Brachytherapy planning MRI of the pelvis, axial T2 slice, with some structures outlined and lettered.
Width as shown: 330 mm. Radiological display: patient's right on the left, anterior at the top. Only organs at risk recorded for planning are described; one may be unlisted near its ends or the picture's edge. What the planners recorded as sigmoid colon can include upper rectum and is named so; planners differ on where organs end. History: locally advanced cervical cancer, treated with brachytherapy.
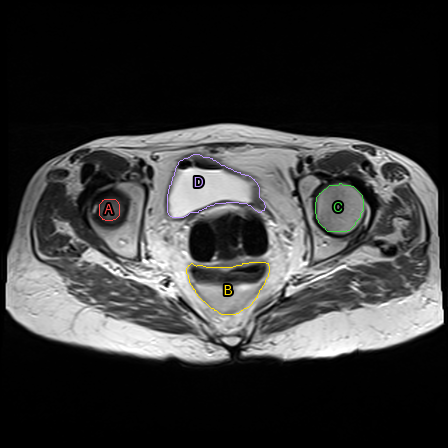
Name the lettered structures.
A: right femoral head
B: rectum
C: left femoral head
D: urinary bladder
This image is taken about 1.5 cm above the center of the femoral heads. The urinary bladder is 7.3 x 4.7 cm in width and depth on this image. The rectum is 6.2 x 3.9 cm in width and depth here. The urinary bladder and the rectum lie 35 mm apart at their closest.